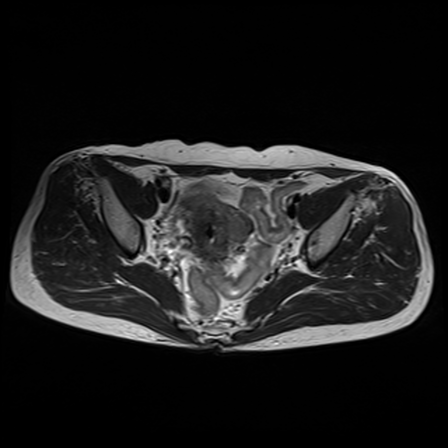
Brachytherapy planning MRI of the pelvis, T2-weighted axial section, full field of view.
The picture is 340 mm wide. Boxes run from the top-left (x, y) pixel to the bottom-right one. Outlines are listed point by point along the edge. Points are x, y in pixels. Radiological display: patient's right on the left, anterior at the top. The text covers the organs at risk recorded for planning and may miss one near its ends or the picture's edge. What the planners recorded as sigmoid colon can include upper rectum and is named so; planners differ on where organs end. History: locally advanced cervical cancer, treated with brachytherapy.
Level: about 3.5 cm cranial to the center of the femoral heads. The bladder measures 3.4 x 1.2 cm (width x depth). The upper rectum/sigmoid colon appears as two separate parts on this slice.
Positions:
- Bladder: outline 198,181 210,181 212,182 216,182 220,185 227,186 231,191 231,193 230,195 226,195 217,191 213,191 209,188 200,188 199,189 189,191 188,189 188,186 191,184
- Upper rectum/sigmoid colon (part 1): outline 193,266 202,273 206,283 217,297 217,305 209,314 199,314 193,310 199,305 191,296 188,286 188,276
- Upper rectum/sigmoid colon (part 2): outline 259,245 273,245 275,248 272,251 268,266 241,296 227,297 206,276 206,273 214,268 223,268 226,273 233,277 238,276 247,269 248,258 254,258 256,255 256,248